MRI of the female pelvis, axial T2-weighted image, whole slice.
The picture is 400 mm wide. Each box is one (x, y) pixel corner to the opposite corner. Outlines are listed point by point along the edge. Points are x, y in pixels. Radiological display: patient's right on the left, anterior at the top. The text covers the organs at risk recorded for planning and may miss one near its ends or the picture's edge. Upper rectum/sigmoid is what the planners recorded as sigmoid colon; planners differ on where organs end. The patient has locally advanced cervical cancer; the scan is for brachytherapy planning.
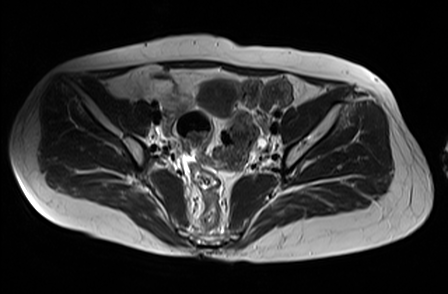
Level: about 5 cm above the center of the femoral heads. This slice includes the upper rectum/sigmoid colon.
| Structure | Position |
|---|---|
| upper rectum/sigmoid colon | box (172, 109) to (220, 231) |